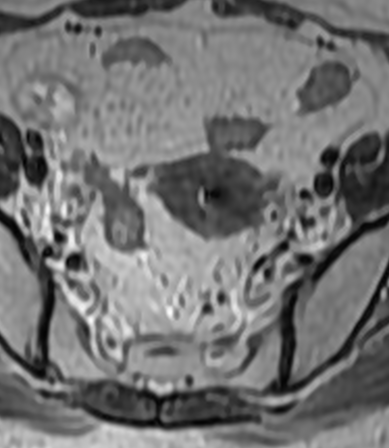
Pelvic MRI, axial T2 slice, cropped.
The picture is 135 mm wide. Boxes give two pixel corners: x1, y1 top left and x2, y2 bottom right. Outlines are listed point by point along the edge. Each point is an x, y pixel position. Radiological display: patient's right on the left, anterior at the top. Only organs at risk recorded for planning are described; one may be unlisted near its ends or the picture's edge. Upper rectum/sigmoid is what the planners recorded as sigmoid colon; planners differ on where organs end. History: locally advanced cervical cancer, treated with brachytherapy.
The upper rectum/sigmoid colon is seen to the patient's right of the midline.
[{"name": "upper rectum/sigmoid colon", "at": "outline 94,163 100,165 111,186 117,184 130,194 138,209 140,238 130,248 111,244 105,234 105,202 88,182 88,169"}]